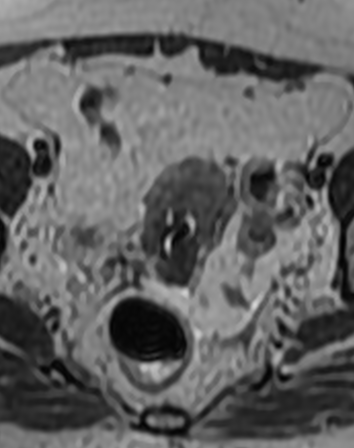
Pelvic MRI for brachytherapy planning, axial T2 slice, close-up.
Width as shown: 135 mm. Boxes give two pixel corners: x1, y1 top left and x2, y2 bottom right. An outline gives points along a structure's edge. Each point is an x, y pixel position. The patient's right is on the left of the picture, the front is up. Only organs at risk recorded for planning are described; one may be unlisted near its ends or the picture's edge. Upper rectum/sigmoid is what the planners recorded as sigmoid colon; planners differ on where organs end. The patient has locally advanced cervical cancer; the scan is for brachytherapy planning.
The bladder is 1.0 x 0.9 cm in width and depth on this image. The rectum measures 3.8 x 3.8 cm (width x depth).
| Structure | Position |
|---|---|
| bladder | box x1=72 y1=226 x2=97 y2=247 |
| rectum | box x1=101 y1=291 x2=198 y2=391 |